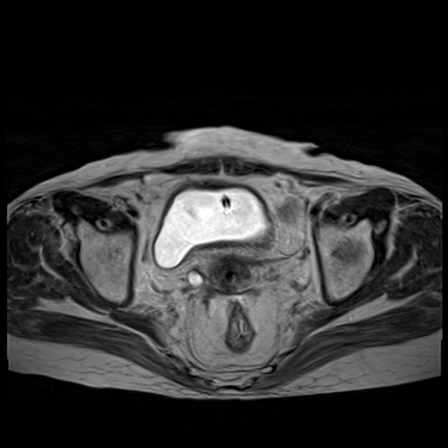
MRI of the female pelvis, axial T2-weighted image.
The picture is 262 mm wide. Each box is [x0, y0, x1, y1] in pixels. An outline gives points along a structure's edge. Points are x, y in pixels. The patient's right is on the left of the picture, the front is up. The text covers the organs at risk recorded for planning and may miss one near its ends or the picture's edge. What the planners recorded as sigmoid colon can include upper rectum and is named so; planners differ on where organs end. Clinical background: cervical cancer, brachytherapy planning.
This image is taken about 2 cm above the center of the femoral heads.
[{"name": "bladder", "at": "box [154, 179, 275, 266]"}, {"name": "rectum", "at": "box [225, 304, 255, 350]"}]